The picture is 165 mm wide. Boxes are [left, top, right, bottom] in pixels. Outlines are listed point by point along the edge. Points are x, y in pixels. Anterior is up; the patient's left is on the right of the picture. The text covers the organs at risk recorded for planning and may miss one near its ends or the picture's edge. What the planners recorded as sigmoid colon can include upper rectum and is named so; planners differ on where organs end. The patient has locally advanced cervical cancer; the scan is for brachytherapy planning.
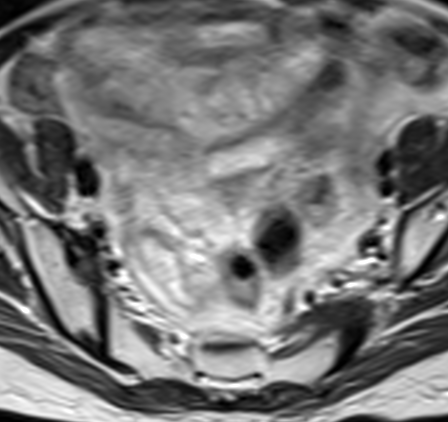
Brachytherapy planning MRI of the pelvis, axial T2 slice, close-up.
The bladder is 23 x 23 mm in width and depth on this image.
[{"name": "bladder", "at": "outline 238,54 258,54 264,60 258,104 250,113 230,113 213,107 205,99 208,82"}]